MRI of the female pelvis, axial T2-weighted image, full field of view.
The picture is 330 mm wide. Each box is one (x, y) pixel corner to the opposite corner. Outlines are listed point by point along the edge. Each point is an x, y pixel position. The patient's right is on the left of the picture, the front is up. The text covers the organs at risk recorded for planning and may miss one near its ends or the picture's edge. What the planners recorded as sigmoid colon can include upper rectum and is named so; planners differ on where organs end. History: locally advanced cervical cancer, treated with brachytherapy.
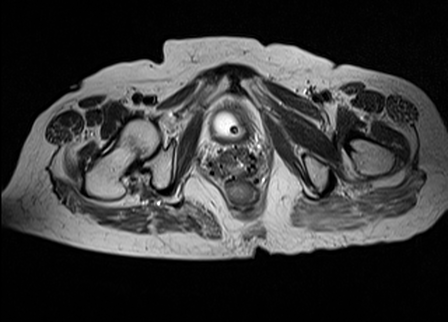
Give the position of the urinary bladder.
Box (210, 99) to (251, 143).
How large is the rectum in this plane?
The rectum measures 23 x 20 mm (width x depth).
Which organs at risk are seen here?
Organs at risk on this slice: the urinary bladder and the rectum.
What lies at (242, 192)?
Rectum.
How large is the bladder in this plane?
The urinary bladder is 31 x 33 mm in width and depth on this image.